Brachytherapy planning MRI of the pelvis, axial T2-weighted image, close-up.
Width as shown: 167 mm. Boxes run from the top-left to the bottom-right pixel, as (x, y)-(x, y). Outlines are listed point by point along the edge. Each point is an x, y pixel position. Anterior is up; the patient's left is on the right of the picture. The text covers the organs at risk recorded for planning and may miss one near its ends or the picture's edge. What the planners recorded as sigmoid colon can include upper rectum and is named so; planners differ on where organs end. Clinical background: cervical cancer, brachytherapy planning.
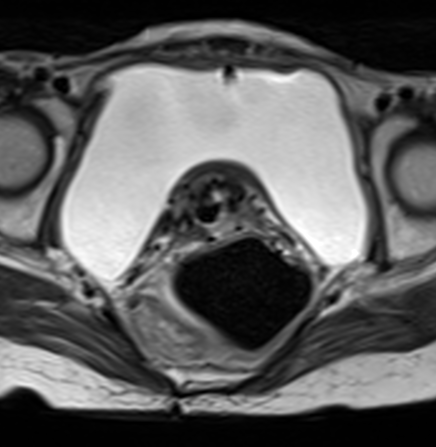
This slice includes the bladder and the rectum. The bladder measures 121 x 86 mm (width x depth). The rectum is 71 x 51 mm in width and depth here. A gap of 6 mm separates the bladder from the rectum on this image.
Positions:
- Bladder: outline (117, 61) (326, 69) (351, 114) (351, 142) (369, 208) (359, 248) (336, 266) (326, 263) (286, 225) (256, 175) (215, 160) (195, 165) (162, 205) (119, 281) (99, 283) (79, 273) (56, 238) (56, 208) (89, 127) (94, 87)
- Rectum: outline (245, 235) (266, 238) (314, 273) (316, 301) (306, 319) (271, 356) (248, 367) (187, 367) (157, 354) (134, 311) (142, 283) (175, 258)